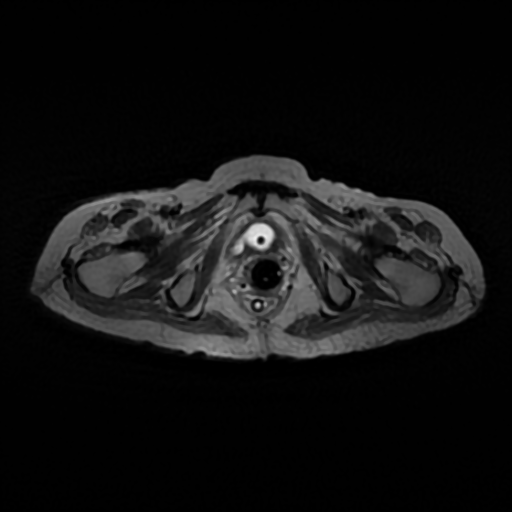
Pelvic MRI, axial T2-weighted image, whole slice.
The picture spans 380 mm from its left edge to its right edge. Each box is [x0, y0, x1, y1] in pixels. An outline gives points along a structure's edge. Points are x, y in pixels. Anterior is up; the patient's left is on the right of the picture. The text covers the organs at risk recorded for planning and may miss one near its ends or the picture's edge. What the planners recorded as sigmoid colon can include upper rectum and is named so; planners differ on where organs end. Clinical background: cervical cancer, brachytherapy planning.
The slice passes about 2.5 cm below the center of the femoral heads. Organs at risk on this slice: the bladder and the rectum. The bladder measures 39 x 27 mm (width x depth). The rectum measures 33 x 20 mm (width x depth).
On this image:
- Bladder: outline 254,220 265,220 275,226 279,232 276,243 265,251 244,247 236,255 228,254 227,248 233,238
- Rectum: outline 240,291 249,293 263,293 278,296 281,299 281,303 274,313 270,316 260,317 248,311 243,306 237,295 238,292